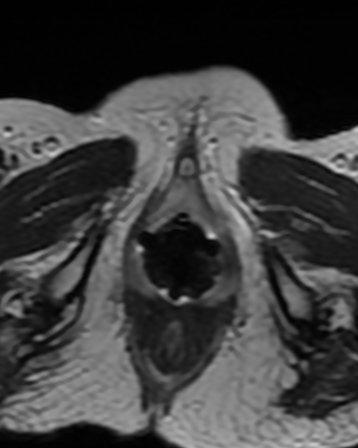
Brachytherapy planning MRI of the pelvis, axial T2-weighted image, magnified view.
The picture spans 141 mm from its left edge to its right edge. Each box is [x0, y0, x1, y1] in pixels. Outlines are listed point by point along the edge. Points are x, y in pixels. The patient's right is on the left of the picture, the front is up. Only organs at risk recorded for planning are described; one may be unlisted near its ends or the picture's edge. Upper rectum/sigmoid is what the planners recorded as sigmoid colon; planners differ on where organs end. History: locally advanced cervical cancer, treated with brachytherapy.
The rectum is 42 x 29 mm in width and depth here.
Structures:
- Rectum: box [129, 298, 236, 372]